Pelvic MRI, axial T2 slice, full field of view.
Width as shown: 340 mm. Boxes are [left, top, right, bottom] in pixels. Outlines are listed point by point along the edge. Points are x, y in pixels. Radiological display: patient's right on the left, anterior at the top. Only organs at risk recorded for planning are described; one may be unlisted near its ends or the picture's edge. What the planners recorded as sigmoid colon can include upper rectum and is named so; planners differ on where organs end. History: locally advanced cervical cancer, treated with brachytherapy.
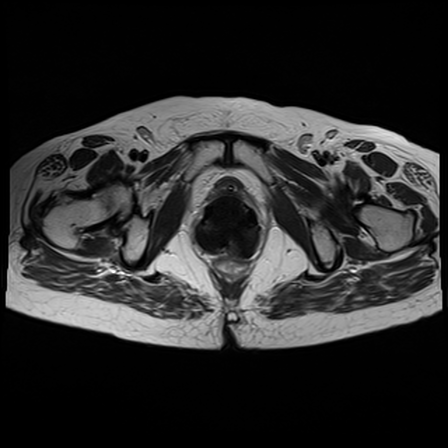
The slice passes about 2.5 cm caudal to the center of the femoral heads. Organs at risk on this slice: the rectum. The rectum is 26 x 13 mm in width and depth here.
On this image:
- Rectum: box [214, 259, 247, 275]